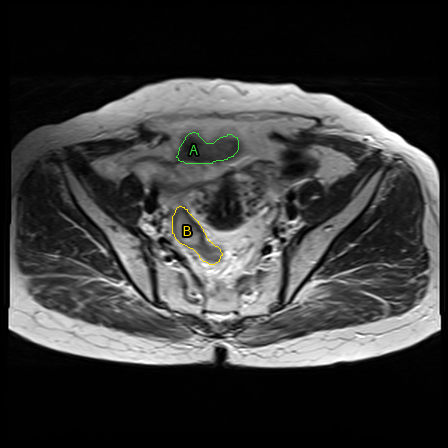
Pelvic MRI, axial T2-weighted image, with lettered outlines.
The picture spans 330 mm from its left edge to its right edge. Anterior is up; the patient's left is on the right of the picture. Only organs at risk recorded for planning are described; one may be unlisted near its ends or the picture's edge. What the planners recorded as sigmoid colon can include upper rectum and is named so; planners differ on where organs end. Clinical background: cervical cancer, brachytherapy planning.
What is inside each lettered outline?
A: urinary bladder
B: upper rectum/sigmoid colon
This image is taken about 6 cm above the center of the femoral heads. The upper rectum/sigmoid colon lies to the patient's right of the midline.